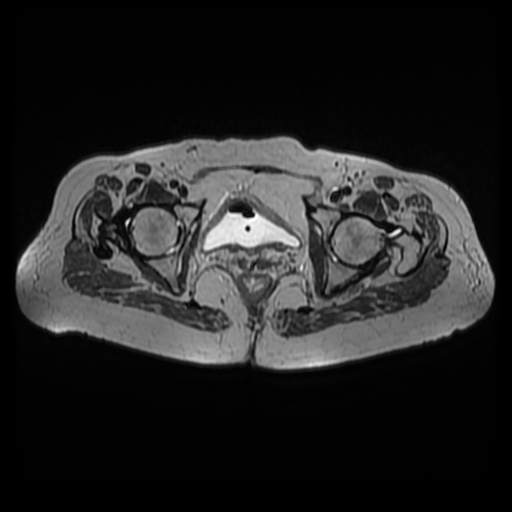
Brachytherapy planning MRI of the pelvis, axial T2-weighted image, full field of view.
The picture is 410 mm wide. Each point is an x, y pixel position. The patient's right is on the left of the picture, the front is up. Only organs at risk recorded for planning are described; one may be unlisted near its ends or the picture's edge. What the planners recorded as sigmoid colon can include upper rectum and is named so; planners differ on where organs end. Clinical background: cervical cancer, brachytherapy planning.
This image is taken near the center of the femoral heads. The bladder measures 80 x 49 mm (width x depth). The rectum is 23 x 22 mm in width and depth here. A gap of 22 mm separates the bladder from the rectum on this image.
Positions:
- Bladder: (242, 221)
- Rectum: (255, 287)
- Right femoral head: (154, 231)